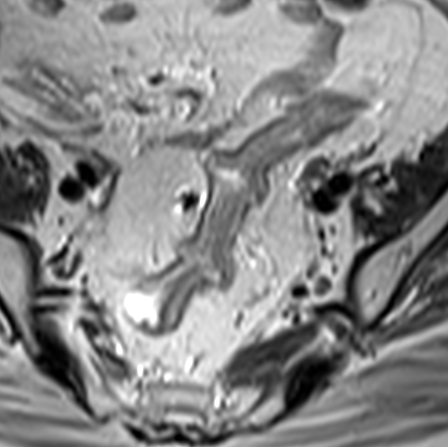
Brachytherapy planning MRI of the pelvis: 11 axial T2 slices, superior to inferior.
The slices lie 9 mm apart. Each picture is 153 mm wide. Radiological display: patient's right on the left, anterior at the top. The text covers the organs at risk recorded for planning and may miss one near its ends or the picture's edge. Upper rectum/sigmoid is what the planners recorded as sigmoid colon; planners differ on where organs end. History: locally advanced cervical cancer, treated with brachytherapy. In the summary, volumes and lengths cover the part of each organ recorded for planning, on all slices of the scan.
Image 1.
Organs at risk on this image: the upper rectum/sigmoid colon. The upper rectum/sigmoid colon lies across the midline.
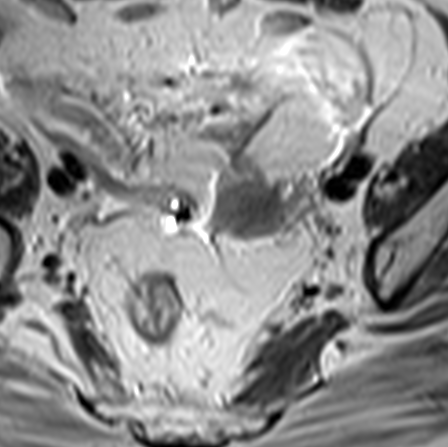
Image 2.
This slice includes the rectum.
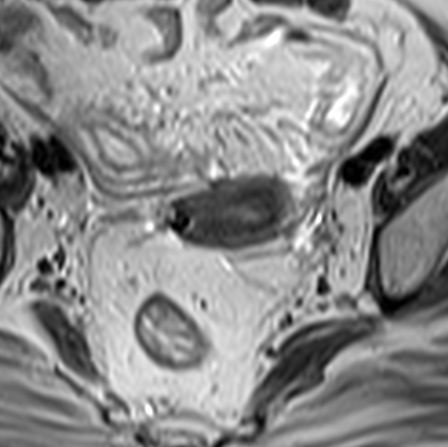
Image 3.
Organs at risk on this slice: the rectum. The rectum measures 24 x 25 mm (width x depth).
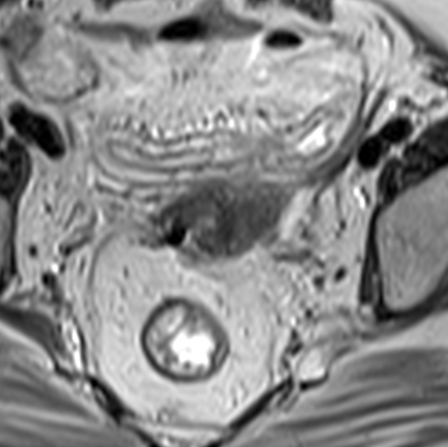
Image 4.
This slice includes the rectum. The rectum is 29 x 30 mm in width and depth here.
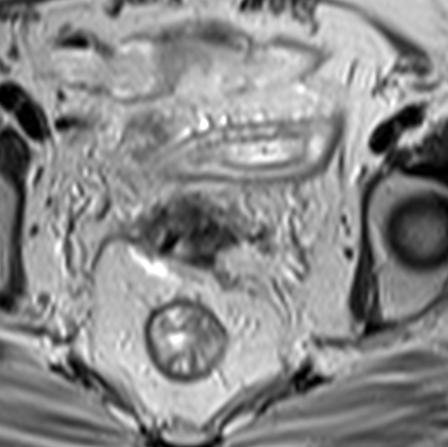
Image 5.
This slice includes the bladder and the rectum. The bladder measures 14 x 14 mm (width x depth).
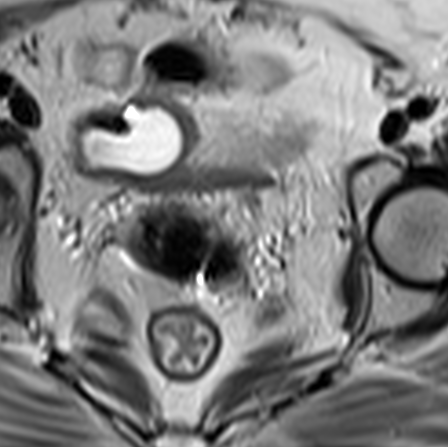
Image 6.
Organs at risk on this image: the bladder and the rectum. A gap of 46 mm separates the bladder from the rectum on this image.
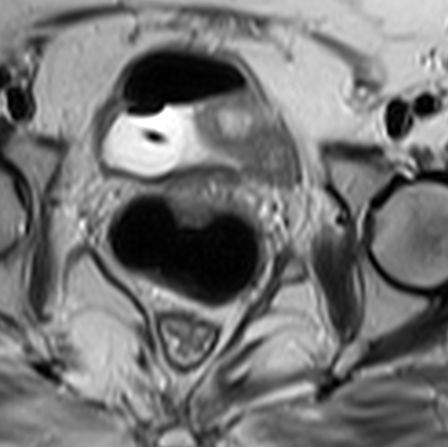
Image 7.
Organs at risk on this image: the bladder and the rectum. The bladder measures 71 x 50 mm (width x depth). A gap of 46 mm separates the bladder from the rectum on this image.
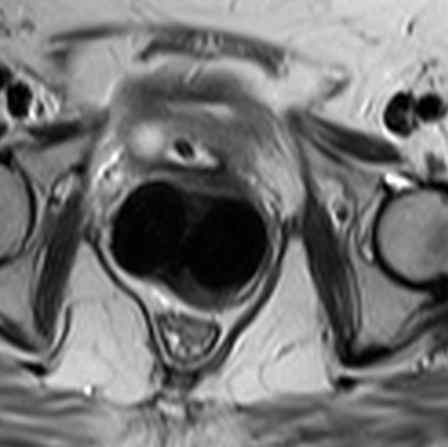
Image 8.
This slice includes the bladder and the rectum.
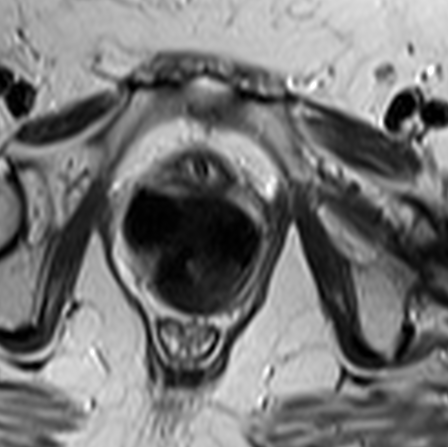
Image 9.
Organs at risk on this slice: the rectum.
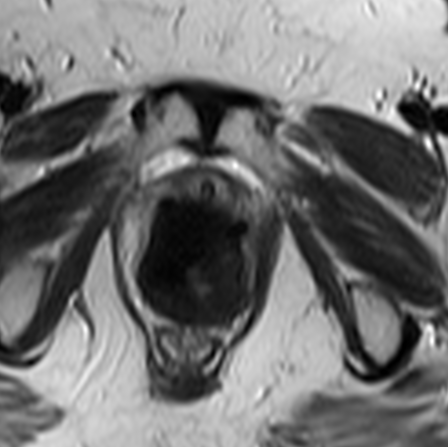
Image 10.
Organs at risk on this image: the rectum. The rectum measures 18 x 14 mm (width x depth).
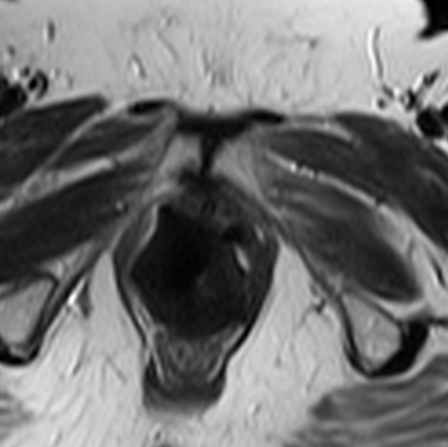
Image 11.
This slice includes the rectum. The rectum measures 16 x 14 mm (width x depth).
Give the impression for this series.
Bladder, as recorded: about 51 mL, 3.0 cm tall. The recorded part of the rectum is 8.7 cm tall, about 30 mL. Upper rectum/sigmoid colon, recorded part: about 14 mL over 0.9 cm in height. The rectum is deepest on image 4 (30 mm front to back).